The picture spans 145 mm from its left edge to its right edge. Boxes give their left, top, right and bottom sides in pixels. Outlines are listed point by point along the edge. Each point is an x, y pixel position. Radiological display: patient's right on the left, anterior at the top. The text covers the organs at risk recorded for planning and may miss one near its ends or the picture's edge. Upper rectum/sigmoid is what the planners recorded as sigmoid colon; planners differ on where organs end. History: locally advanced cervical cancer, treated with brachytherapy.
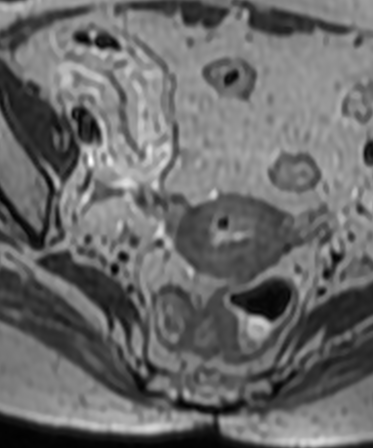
Pelvic MRI, axial T2 slice, cropped.
Organs at risk on this image: the upper rectum/sigmoid colon. The upper rectum/sigmoid colon lies across the midline.
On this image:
- Upper rectum/sigmoid colon: outline (254, 276) (282, 276) (297, 289) (289, 324) (262, 352) (202, 354) (173, 348) (161, 338) (155, 301) (163, 291) (177, 289) (206, 305) (225, 287)